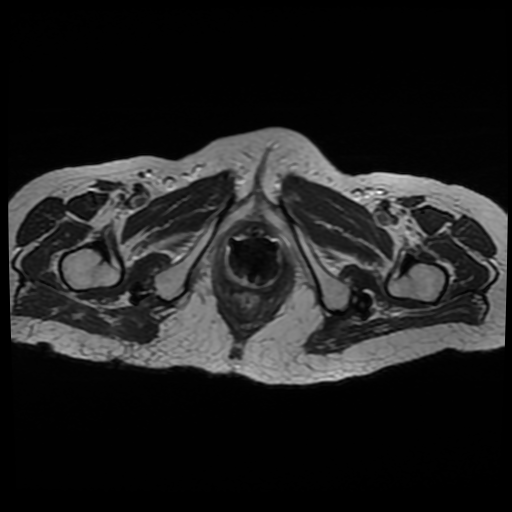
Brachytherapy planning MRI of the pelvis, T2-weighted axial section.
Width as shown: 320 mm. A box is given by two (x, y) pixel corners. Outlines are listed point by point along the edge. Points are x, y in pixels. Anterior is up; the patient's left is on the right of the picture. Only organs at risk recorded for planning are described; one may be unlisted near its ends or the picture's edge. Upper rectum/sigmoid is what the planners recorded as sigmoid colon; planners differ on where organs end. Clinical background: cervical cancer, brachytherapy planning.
The slice passes about 4.5 cm caudal to the center of the femoral heads. The rectum measures 25 x 21 mm (width x depth).
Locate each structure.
The rectum is seen at box (224, 288)-(263, 321).